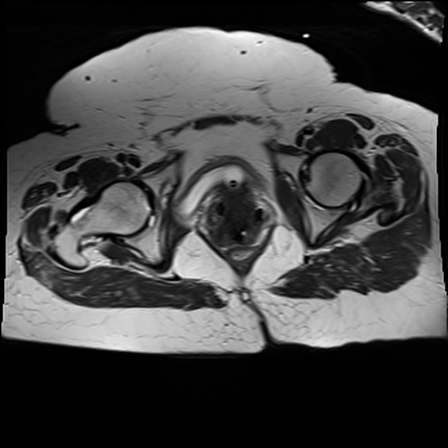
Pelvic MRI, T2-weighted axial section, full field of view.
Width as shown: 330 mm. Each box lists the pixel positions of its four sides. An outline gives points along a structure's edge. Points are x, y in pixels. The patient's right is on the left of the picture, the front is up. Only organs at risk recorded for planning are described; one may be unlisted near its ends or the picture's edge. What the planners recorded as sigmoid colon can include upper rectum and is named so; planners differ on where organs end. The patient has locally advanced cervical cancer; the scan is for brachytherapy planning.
This image is taken near the center of the femoral heads.
[{"name": "bladder", "at": "outline (220, 157) (242, 160) (255, 170) (259, 178) (258, 182) (242, 184) (238, 186) (226, 186) (214, 182) (195, 212) (186, 219) (182, 217) (175, 209) (177, 196) (205, 164)"}, {"name": "rectum", "at": "outline (254, 245) (259, 247) (261, 252) (259, 255) (252, 259) (248, 266) (244, 269) (240, 269) (233, 265) (226, 254) (227, 249) (230, 248) (234, 249) (238, 248) (249, 248)"}, {"name": "left femoral head", "at": "outline (325, 154) (346, 156) (357, 168) (354, 189) (343, 200) (331, 205) (315, 199) (305, 188) (314, 164)"}]